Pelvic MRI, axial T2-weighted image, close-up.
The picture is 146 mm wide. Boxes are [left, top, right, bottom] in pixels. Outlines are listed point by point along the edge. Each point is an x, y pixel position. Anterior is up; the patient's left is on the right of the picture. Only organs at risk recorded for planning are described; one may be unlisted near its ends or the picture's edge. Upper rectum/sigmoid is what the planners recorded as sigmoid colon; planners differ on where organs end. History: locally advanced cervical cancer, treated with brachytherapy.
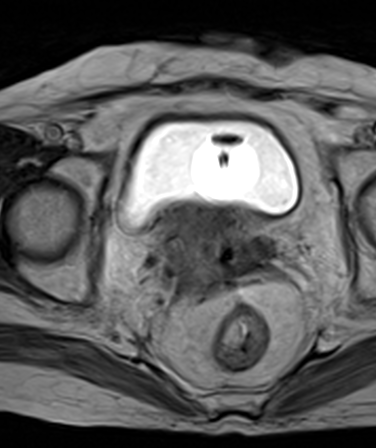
This slice includes the urinary bladder, the rectum and the right femoral head. The rectum measures 22 x 26 mm (width x depth). The urinary bladder and the rectum lie 37 mm apart at their closest.
The urinary bladder lies at box [116, 110, 301, 231].
The rectum is seen at box [213, 306, 269, 373].
The right femoral head is seen at box [6, 184, 79, 259].